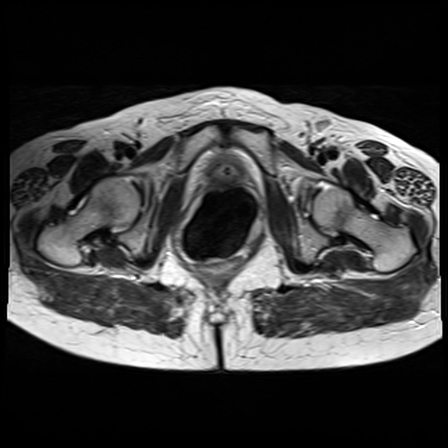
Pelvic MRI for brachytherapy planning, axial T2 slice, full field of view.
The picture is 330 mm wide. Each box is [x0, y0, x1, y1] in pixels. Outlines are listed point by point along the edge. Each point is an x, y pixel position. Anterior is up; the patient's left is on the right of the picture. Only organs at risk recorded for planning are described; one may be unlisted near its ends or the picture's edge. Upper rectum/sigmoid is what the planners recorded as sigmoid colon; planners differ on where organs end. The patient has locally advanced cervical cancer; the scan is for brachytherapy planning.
This image is taken about 2 cm caudal to the center of the femoral heads. This slice includes the rectum. The rectum is 3.4 x 1.9 cm in width and depth here.
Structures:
- Rectum: outline 234,256 241,258 242,263 237,270 223,280 210,280 205,275 200,273 198,269 199,265 202,263 209,266 216,266